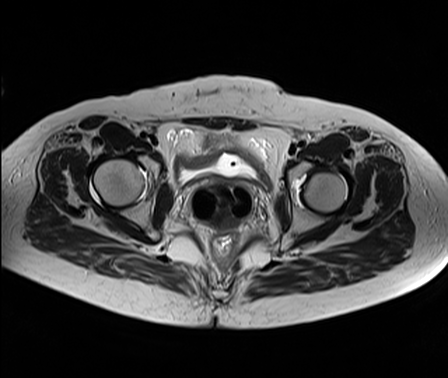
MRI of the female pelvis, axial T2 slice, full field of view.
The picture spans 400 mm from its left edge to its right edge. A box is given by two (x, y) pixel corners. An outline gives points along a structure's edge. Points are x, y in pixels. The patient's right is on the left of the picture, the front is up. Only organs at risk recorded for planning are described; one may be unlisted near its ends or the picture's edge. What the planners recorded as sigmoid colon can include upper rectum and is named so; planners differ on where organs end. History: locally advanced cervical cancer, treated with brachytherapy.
Level: about 1 cm above the center of the femoral heads. The rectum is 24 x 34 mm in width and depth here.
The urinary bladder is seen at box (174, 133)-(272, 191).
The rectum occupies box (210, 232)-(236, 269).
The right femoral head is seen at box (94, 158)-(143, 205).
The left femoral head is seen at box (304, 172)-(343, 210).